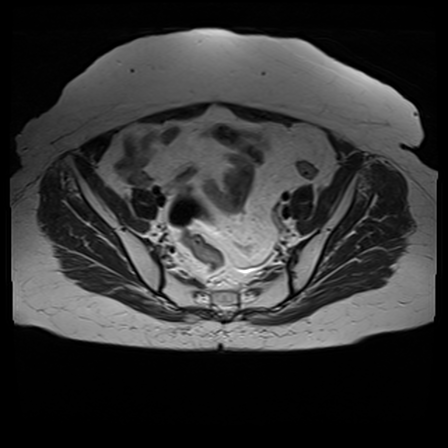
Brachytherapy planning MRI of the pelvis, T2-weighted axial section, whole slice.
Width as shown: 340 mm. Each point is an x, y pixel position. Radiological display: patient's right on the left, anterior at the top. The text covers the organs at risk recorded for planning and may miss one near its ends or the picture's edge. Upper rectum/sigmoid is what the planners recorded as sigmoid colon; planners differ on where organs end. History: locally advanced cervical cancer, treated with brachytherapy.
Level: about 6.5 cm cranial to the center of the femoral heads. The upper rectum/sigmoid colon is seen to the patient's right of the midline.
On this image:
- Upper rectum/sigmoid colon: (202, 251)